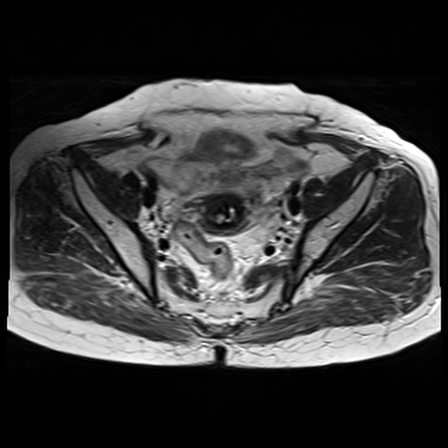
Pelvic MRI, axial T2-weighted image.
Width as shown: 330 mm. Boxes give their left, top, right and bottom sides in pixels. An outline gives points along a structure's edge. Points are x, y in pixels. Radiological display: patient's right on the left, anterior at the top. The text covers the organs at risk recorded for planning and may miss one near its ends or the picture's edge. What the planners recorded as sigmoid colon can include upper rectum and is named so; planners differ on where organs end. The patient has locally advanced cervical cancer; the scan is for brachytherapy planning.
The slice passes about 5 cm cranial to the center of the femoral heads. The urinary bladder is 54 x 24 mm in width and depth on this image.
The urinary bladder lies at outline (216, 130) (230, 130) (247, 137) (251, 143) (249, 153) (241, 158) (219, 158) (214, 161) (189, 161) (181, 158) (181, 150) (193, 149) (196, 146) (198, 137) (202, 133) (210, 133).
Upper rectum/sigmoid: outline (178, 220) (188, 221) (198, 228) (203, 237) (219, 240) (227, 245) (231, 254) (231, 266) (226, 277) (213, 277) (207, 262) (196, 261) (179, 245) (172, 234) (174, 224).